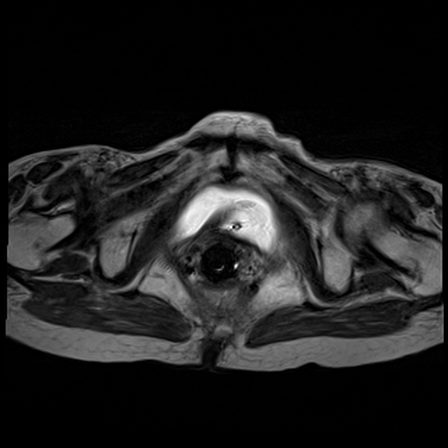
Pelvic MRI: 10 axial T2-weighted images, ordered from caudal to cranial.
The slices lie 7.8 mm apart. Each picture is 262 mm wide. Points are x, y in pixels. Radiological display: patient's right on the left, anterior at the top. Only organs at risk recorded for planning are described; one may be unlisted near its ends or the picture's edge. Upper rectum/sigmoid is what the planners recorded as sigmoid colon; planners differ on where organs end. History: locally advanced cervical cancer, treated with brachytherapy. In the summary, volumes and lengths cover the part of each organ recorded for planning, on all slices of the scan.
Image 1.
Level: about 1.5 cm below the center of the femoral heads. Points: bladder (237, 210), rectum (233, 298).
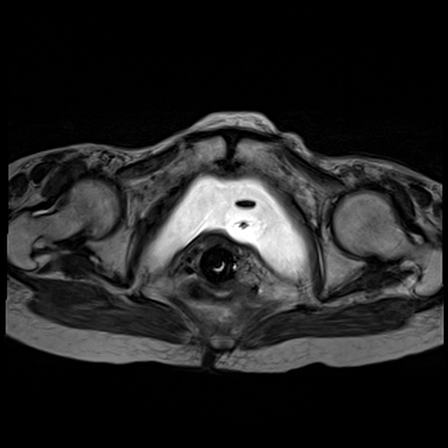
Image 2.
The slice passes about 1 cm below the center of the femoral heads. Points: bladder (237, 202), rectum (223, 314).
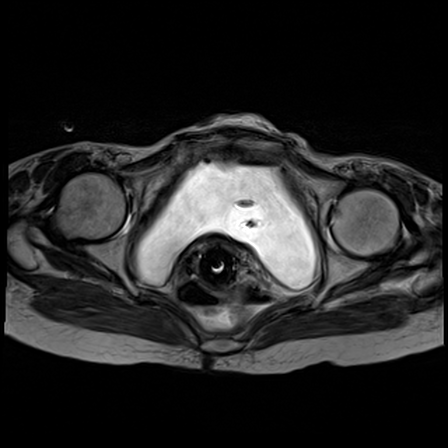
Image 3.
The slice passes near the center of the femoral heads. Points: bladder (237, 191), rectum (216, 311), right femoral head (93, 206), left femoral head (367, 221). On this section the femoral heads are 4.6 cm (right) and 4.2 cm (left) across.
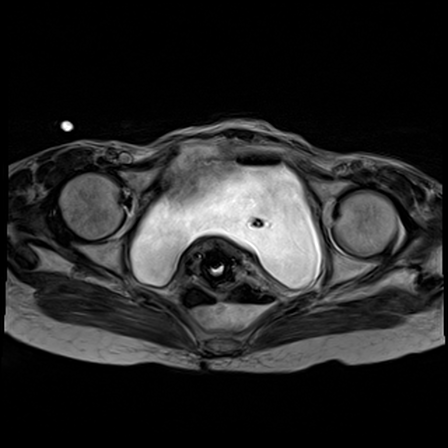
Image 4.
Level: about 1 cm above the center of the femoral heads. Points: bladder (227, 198), rectum (251, 304), right femoral head (93, 205), left femoral head (367, 223). The bladder is 11.3 x 8.0 cm in width and depth on this image. The bladder and the rectum lie 6 mm apart at their closest.
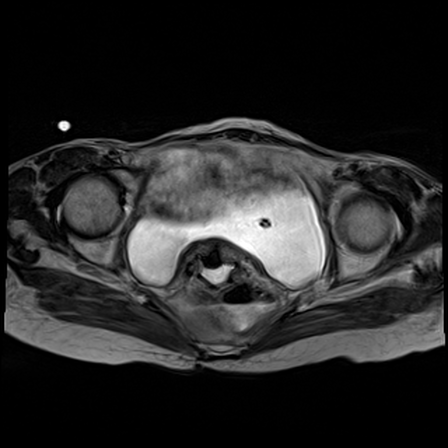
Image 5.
Level: about 1.5 cm above the center of the femoral heads. Points: bladder (283, 233), rectum (237, 312), right femoral head (93, 206), left femoral head (366, 221).
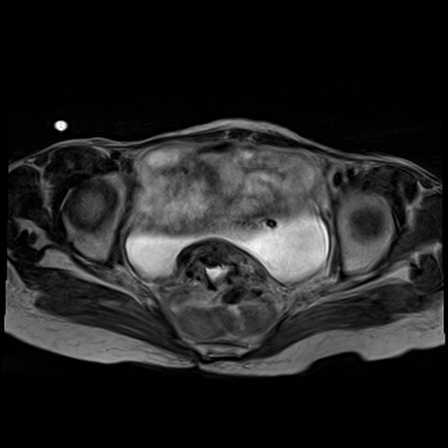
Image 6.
This image is taken about 2.5 cm cranial to the center of the femoral heads. Points: bladder (290, 249), upper rectum/sigmoid (199, 318), right femoral head (91, 206). The upper rectum/sigmoid is seen across the midline. The upper rectum/sigmoid lies 10 mm from the bladder.
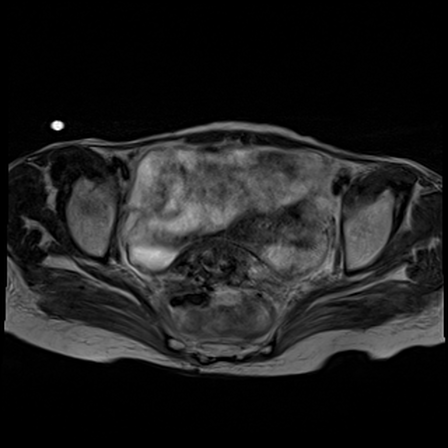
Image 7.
The slice passes about 3 cm above the center of the femoral heads. Points: bladder (157, 255), upper rectum/sigmoid (192, 315). The upper rectum/sigmoid is seen across the midline.
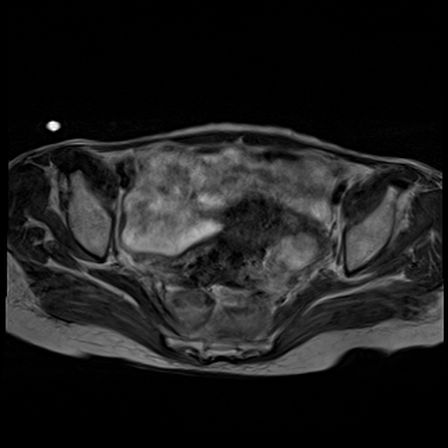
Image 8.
This image is taken about 4 cm above the center of the femoral heads. Points: upper rectum/sigmoid (255, 322). The upper rectum/sigmoid lies across the midline.
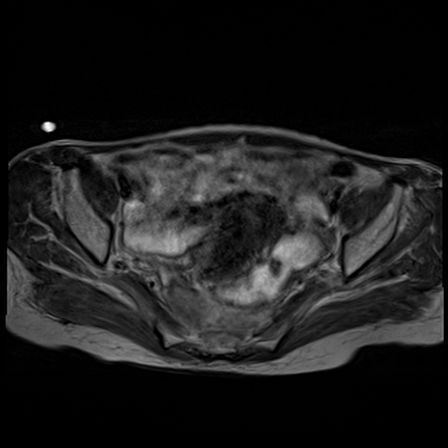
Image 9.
The slice passes about 4.5 cm above the center of the femoral heads. Points: upper rectum/sigmoid (206, 312). The upper rectum/sigmoid is seen across the midline.
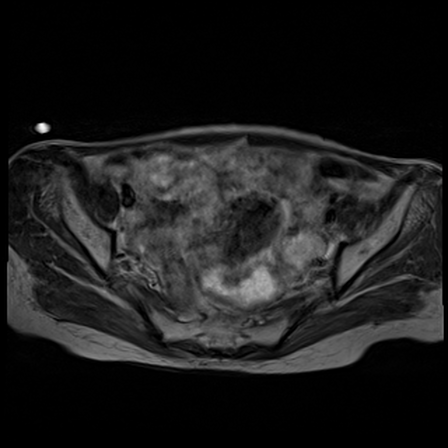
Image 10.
The slice passes about 5.5 cm above the center of the femoral heads. Points: upper rectum/sigmoid (178, 283). The upper rectum/sigmoid is seen to the patient's right of the midline.
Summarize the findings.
- The bladder takes up about 196 mL and is 5.5 cm tall as recorded.
- The recorded part of the rectum is 3.9 cm tall, about 36 mL.
- The recorded part of the upper rectum/sigmoid is 4.2 cm tall, about 49 mL.
- The rectum is deepest on image 4 (31 mm front to back).
- The femoral heads are widest near image 3.